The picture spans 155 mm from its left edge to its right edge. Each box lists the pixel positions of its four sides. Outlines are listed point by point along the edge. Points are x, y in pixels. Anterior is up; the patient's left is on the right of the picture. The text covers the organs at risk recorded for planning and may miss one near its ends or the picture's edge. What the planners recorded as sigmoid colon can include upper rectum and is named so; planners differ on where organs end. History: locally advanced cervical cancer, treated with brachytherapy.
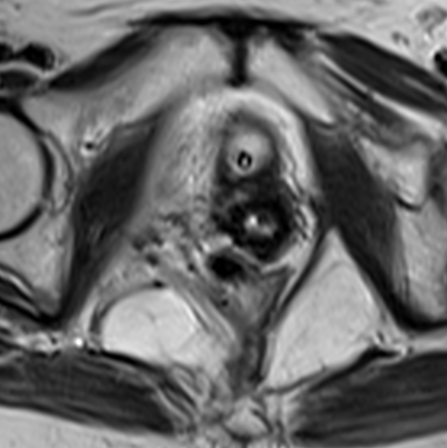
Pelvic MRI, T2-weighted axial section, cropped.
Organs at risk on this image: the urinary bladder and the rectum. The urinary bladder is 2.0 x 2.7 cm in width and depth on this image. The rectum measures 2.9 x 4.5 cm (width x depth).
Urinary bladder: box left=219, top=109, right=276, bottom=186.
The rectum lies at box left=206, top=251, right=289, bottom=379.